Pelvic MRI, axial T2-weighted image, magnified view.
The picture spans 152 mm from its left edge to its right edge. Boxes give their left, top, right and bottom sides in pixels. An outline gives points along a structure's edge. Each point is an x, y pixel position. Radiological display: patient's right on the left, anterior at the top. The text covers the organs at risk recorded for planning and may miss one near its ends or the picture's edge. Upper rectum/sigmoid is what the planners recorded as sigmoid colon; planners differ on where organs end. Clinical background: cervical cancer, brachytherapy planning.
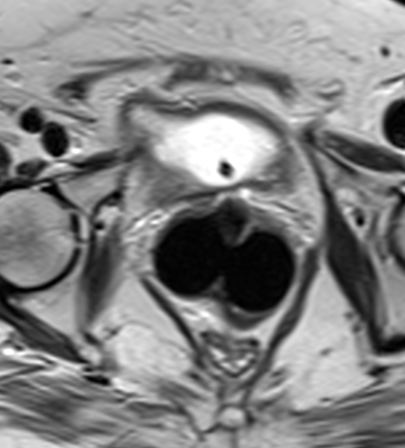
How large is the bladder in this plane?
The bladder measures 67 x 39 mm (width x depth).
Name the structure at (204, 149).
Bladder.
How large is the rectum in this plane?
The rectum is 22 x 16 mm in width and depth here.
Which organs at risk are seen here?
Organs at risk on this slice: the bladder and the rectum.
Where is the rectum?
Outline (210, 338) (216, 338) (225, 344) (248, 344) (254, 347) (257, 356) (239, 376) (228, 379) (222, 376) (202, 350) (204, 341).